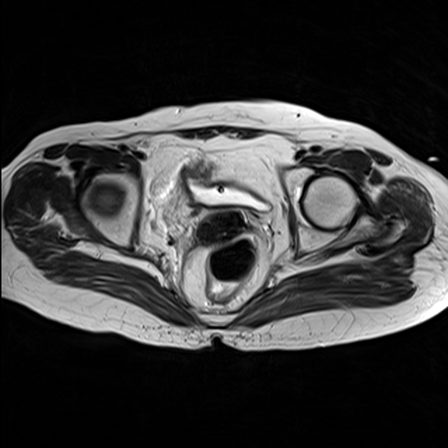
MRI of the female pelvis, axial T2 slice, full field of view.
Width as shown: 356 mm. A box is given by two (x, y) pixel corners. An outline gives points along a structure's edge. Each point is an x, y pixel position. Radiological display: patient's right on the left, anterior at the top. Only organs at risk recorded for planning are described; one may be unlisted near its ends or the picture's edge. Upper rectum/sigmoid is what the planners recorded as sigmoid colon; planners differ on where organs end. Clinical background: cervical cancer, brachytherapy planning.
This image is taken about 0.5 cm cranial to the center of the femoral heads. The bladder measures 73 x 44 mm (width x depth). The bladder and the rectum lie 24 mm apart at their closest.
On this image:
- Bladder: outline (198, 156) (207, 158) (216, 167) (216, 171) (213, 174) (213, 179) (216, 182) (233, 182) (240, 185) (248, 192) (268, 200) (272, 207) (269, 210) (256, 210) (242, 205) (206, 206) (198, 203) (195, 206) (191, 206) (186, 200) (181, 167) (185, 163) (192, 161)
- Rectum: outline (238, 238) (245, 238) (255, 248) (256, 268) (234, 297) (221, 304) (214, 304) (206, 294) (207, 256) (213, 249)
- Right femoral head: outline (107, 189) (111, 189) (116, 193) (116, 202) (109, 209) (102, 209) (97, 203) (97, 196)
- Left femoral head: outline (324, 177) (340, 179) (346, 182) (354, 192) (353, 206) (347, 219) (342, 224) (335, 227) (322, 227) (311, 223) (303, 210) (307, 189)